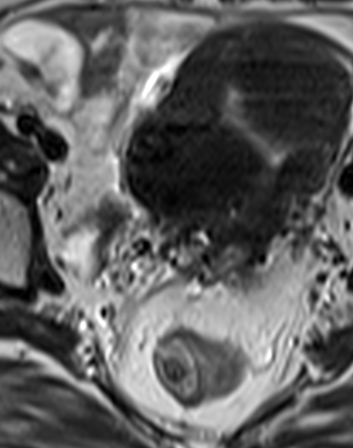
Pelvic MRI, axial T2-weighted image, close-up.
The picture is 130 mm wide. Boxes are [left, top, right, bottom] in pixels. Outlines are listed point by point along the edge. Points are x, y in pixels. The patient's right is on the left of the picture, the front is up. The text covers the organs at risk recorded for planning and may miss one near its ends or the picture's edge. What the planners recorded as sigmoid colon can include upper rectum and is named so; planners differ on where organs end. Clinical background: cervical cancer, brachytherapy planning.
This slice includes the bladder and the rectum. The bladder is 25 x 32 mm in width and depth on this image.
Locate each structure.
The bladder is seen at outline 107,195 124,209 124,219 103,246 103,270 93,280 79,280 59,263 59,239.
The rectum is seen at outline 178,324 188,324 226,348 239,348 246,355 246,375 229,396 185,406 161,385 154,375 154,355 164,334.